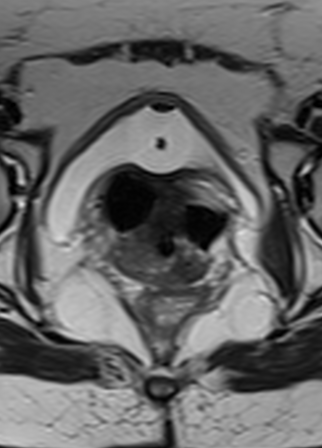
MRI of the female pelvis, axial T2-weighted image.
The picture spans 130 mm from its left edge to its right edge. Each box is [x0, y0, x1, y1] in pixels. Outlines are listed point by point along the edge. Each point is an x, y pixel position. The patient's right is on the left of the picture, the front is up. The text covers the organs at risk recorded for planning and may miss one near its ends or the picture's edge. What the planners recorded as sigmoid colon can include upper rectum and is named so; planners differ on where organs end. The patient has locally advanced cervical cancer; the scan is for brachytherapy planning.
The urinary bladder is 8.8 x 6.3 cm in width and depth on this image.
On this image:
- Urinary bladder: outline 146,90 175,93 214,130 259,193 259,214 251,219 217,172 201,167 148,172 130,164 82,201 72,235 56,243 46,233 43,211 64,156 111,109
- Rectum: outline 196,288 204,288 209,298 164,338 159,338 138,312 138,304 146,293